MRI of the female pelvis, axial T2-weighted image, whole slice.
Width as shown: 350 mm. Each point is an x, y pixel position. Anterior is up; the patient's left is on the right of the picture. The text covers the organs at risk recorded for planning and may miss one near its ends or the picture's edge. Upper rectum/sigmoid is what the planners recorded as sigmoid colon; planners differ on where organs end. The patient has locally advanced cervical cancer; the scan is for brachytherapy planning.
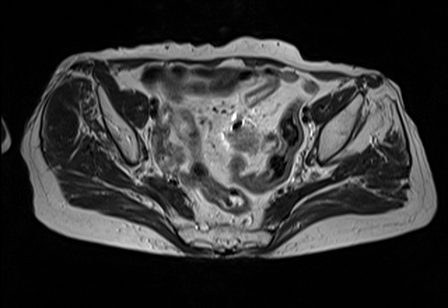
Level: about 4.5 cm above the center of the femoral heads. Organs at risk on this slice: the upper rectum/sigmoid colon. The upper rectum/sigmoid colon is seen across the midline.
[{"name": "upper rectum/sigmoid colon", "at": "(234, 200)"}]